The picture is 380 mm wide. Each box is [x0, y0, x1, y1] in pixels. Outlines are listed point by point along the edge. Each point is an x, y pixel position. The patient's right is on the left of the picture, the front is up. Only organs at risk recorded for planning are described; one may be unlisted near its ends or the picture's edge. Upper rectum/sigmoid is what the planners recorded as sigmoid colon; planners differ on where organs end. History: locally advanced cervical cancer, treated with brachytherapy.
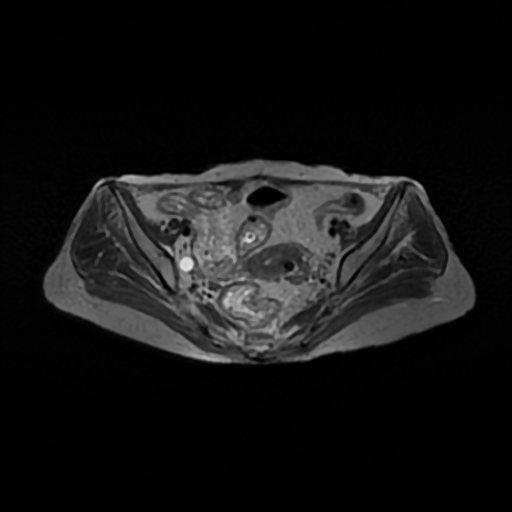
MRI of the female pelvis, axial T2 slice, whole slice.
The slice passes about 4.5 cm above the center of the femoral heads. This slice includes the upper rectum/sigmoid. The upper rectum/sigmoid is seen across the midline.
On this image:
- Upper rectum/sigmoid: box [218, 282, 284, 328]